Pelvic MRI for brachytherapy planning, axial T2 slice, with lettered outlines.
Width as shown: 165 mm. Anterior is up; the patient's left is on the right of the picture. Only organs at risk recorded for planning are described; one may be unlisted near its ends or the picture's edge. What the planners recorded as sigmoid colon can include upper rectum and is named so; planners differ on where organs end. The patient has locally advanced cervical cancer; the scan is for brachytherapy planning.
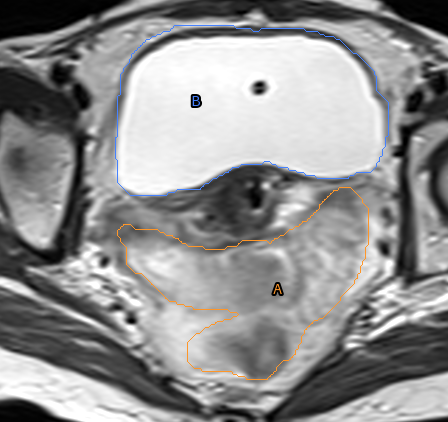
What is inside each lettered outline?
A: upper rectum/sigmoid colon
B: urinary bladder
The upper rectum/sigmoid colon lies across the midline. The upper rectum/sigmoid colon lies 4 mm from the urinary bladder.